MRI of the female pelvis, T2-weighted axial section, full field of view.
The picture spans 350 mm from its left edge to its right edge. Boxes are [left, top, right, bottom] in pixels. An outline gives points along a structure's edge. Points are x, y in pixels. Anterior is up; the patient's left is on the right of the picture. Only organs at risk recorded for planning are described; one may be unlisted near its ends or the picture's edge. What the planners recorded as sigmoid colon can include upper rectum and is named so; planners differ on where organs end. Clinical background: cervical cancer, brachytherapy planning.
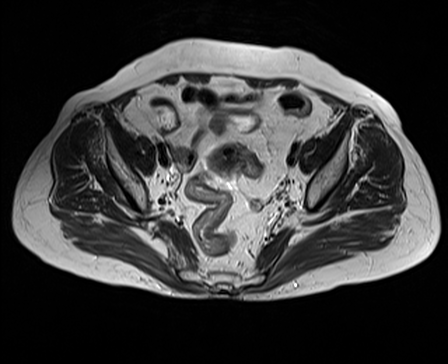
The slice passes about 4.5 cm cranial to the center of the femoral heads.
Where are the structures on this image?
The upper rectum/sigmoid occupies outline 195,175 198,175 207,186 221,192 228,192 233,196 233,203 228,212 214,228 216,234 228,234 233,230 237,233 237,241 223,255 206,254 193,235 195,221 207,209 217,205 213,202 189,199 186,196 186,185.